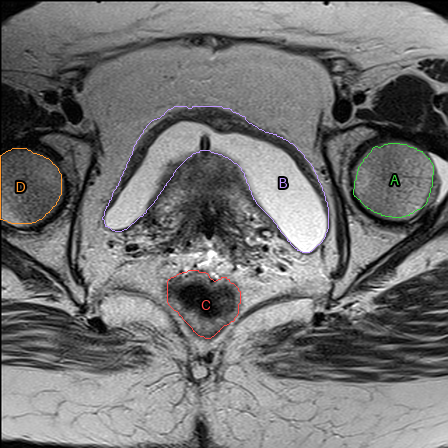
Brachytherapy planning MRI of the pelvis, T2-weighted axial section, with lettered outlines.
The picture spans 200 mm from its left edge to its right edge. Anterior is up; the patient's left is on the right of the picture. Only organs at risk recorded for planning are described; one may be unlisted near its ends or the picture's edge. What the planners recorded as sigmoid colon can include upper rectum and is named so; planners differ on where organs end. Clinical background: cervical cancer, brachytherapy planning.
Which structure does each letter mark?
A: left femoral head
B: bladder
C: rectum
D: right femoral head
The slice passes near the center of the femoral heads. The rectum is 3.3 x 3.1 cm in width and depth here. On this section the femoral heads are 3.5 cm (right) and 3.8 cm (left) across.